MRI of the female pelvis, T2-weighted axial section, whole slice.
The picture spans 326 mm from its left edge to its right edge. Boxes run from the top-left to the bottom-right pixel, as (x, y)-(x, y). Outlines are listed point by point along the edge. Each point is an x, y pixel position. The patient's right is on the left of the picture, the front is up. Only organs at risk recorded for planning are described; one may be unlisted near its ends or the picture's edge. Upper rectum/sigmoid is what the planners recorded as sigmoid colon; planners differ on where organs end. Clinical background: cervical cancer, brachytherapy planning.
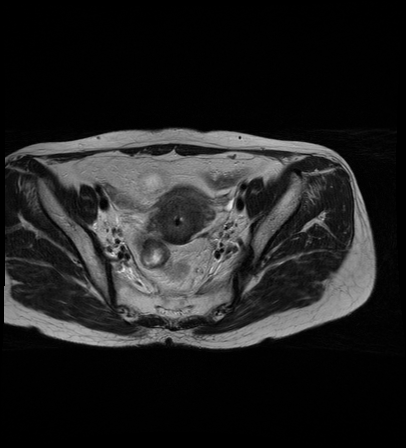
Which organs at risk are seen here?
Organs at risk on this slice: the urinary bladder and the upper rectum/sigmoid.
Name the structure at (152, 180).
Urinary bladder.
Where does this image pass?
This image is taken about 4.5 cm cranial to the center of the femoral heads.
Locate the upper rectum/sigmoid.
Outline (148, 240) (159, 241) (167, 248) (167, 258) (156, 266) (148, 266) (141, 261) (144, 244).
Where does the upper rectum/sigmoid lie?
The upper rectum/sigmoid lies to the patient's right of the midline.